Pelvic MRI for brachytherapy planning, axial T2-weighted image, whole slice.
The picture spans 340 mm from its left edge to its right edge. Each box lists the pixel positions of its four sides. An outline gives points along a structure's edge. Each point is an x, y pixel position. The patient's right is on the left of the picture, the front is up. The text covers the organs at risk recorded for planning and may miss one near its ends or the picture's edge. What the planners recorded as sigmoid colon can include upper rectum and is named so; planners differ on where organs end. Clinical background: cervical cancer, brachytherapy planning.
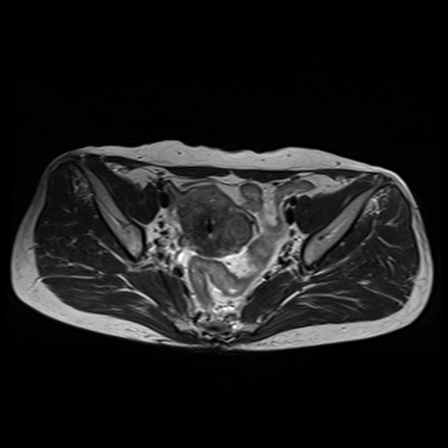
Level: about 4.5 cm cranial to the center of the femoral heads. Organs at risk on this slice: the upper rectum/sigmoid colon. The upper rectum/sigmoid colon is seen across the midline.
The upper rectum/sigmoid colon occupies outline (192, 258) (202, 258) (207, 261) (219, 262) (231, 273) (247, 279) (248, 284) (241, 293) (224, 294) (212, 282) (209, 275) (205, 272) (203, 273) (203, 284) (205, 291) (209, 298) (209, 301) (205, 303) (199, 297) (189, 275) (189, 263).